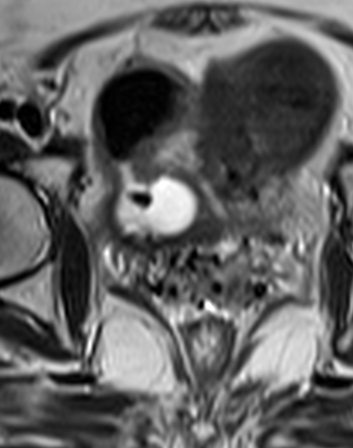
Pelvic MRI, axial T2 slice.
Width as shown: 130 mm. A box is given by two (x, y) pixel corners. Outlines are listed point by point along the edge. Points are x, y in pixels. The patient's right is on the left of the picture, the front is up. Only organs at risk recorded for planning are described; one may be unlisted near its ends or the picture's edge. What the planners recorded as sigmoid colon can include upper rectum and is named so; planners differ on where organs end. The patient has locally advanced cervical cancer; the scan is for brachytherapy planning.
Organs at risk on this image: the urinary bladder and the rectum. The urinary bladder is 49 x 72 mm in width and depth on this image. The urinary bladder and the rectum lie 27 mm apart at their closest.
The urinary bladder is seen at box (85, 54)-(217, 251).
The rectum is seen at box (184, 316)-(234, 376).